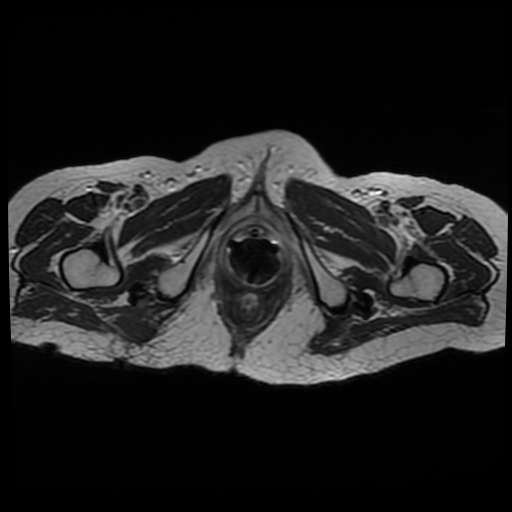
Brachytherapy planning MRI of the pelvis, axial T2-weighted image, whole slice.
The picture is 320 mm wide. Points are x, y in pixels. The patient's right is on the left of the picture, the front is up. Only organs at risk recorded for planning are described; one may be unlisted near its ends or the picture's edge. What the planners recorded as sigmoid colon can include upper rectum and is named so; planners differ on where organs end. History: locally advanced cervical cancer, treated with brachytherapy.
The slice passes about 5 cm caudal to the center of the femoral heads. The rectum is 28 x 25 mm in width and depth here.
Rectum: (245, 306).